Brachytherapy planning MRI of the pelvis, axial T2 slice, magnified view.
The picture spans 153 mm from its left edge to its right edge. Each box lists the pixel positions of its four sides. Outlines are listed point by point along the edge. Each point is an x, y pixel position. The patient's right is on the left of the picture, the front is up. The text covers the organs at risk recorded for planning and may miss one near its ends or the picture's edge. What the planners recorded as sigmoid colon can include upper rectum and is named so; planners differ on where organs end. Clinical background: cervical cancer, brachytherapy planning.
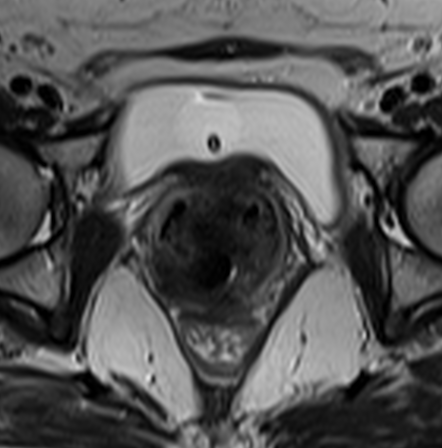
The bladder is 80 x 51 mm in width and depth on this image. The bladder and the rectum lie 42 mm apart at their closest.
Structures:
- Bladder: box left=111, top=76, right=340, bottom=223
- Rectum: box left=180, top=310, right=255, bottom=369